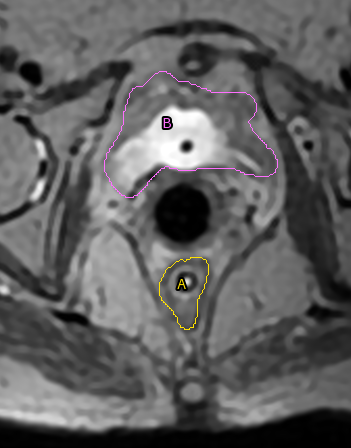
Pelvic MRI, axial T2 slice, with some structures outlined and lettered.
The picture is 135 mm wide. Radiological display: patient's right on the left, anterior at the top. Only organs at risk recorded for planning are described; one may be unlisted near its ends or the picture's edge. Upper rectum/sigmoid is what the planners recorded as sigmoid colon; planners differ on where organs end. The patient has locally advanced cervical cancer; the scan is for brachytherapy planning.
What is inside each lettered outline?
A: rectum
B: bladder
The bladder measures 66 x 49 mm (width x depth). The rectum measures 19 x 28 mm (width x depth). The bladder and the rectum lie 30 mm apart at their closest.